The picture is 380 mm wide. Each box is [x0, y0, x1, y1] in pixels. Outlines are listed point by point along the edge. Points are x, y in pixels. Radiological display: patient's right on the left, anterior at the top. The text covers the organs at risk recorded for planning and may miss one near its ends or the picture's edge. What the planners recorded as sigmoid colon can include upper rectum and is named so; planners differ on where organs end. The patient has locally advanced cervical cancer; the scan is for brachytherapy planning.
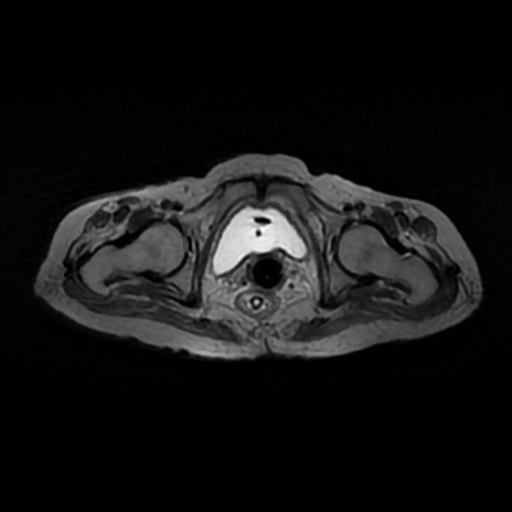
MRI of the female pelvis, axial T2-weighted image, whole slice.
Level: about 1 cm below the center of the femoral heads. The bladder and the rectum lie 17 mm apart at their closest.
[{"name": "bladder", "at": "box [210, 204, 307, 275]"}, {"name": "rectum", "at": "box [235, 289, 279, 316]"}]